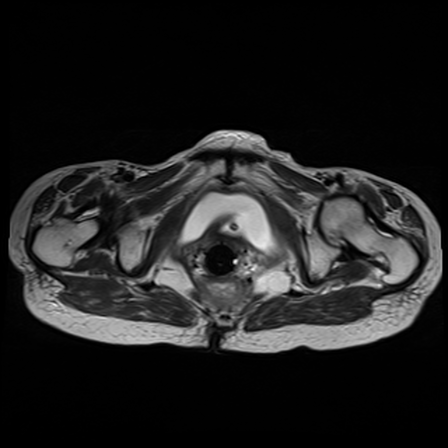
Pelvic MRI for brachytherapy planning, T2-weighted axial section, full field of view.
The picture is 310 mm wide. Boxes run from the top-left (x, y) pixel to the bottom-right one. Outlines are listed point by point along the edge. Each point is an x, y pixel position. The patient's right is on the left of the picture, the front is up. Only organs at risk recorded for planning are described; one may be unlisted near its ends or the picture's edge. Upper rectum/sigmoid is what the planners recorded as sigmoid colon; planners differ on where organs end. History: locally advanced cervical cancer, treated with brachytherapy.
Level: about 2 cm below the center of the femoral heads. Organs at risk on this slice: the urinary bladder and the rectum.
The urinary bladder is seen at outline 210,191 242,193 259,202 266,213 272,234 283,245 282,255 270,258 258,251 245,238 220,231 220,219 193,242 186,245 177,244 175,238 195,202 198,198.
The rectum lies at outline 209,277 220,282 235,280 241,283 242,290 238,298 235,300 221,300 214,297 205,286 205,282.